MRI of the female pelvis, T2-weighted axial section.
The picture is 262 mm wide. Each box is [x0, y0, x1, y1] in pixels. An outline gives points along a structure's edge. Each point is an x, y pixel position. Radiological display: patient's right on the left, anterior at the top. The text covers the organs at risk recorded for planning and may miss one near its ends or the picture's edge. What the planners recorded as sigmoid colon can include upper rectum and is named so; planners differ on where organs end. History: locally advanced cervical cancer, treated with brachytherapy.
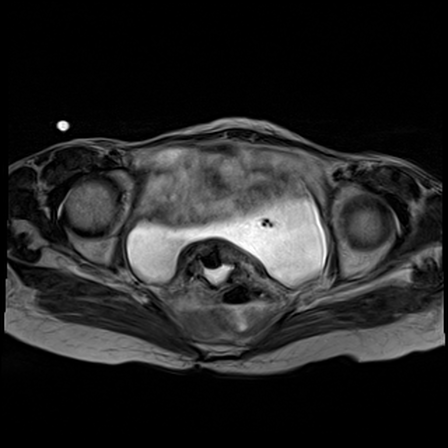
Level: about 2 cm cranial to the center of the femoral heads. This slice includes the bladder, the upper rectum/sigmoid and both femoral heads. The upper rectum/sigmoid is seen across the midline. The upper rectum/sigmoid comes within 5 mm of the bladder.
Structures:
- Bladder: outline 300,195 319,202 326,223 326,244 321,269 293,284 273,280 237,244 217,235 203,237 192,244 164,284 142,280 125,263 128,237 142,217 153,221 200,220 237,214
- Upper rectum/sigmoid: outline 235,286 254,286 268,294 280,293 284,301 242,338 207,338 186,325 186,315 192,310
- Right femoral head: outline 79,182 98,182 115,196 116,216 107,230 79,231 72,224 66,213 66,191
- Left femoral head: outline 352,203 373,203 377,207 381,231 371,241 353,241 349,237 345,213